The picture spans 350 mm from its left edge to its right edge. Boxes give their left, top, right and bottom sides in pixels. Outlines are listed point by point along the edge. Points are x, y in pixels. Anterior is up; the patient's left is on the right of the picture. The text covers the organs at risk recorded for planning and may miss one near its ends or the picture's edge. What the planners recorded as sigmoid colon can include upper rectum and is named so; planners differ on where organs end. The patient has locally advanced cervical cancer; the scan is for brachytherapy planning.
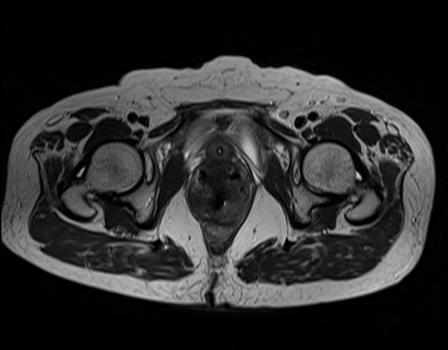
MRI of the female pelvis, axial T2 slice.
This image is taken near the center of the femoral heads. This slice includes the rectum and both femoral heads. The rectum is 23 x 16 mm in width and depth here. In this plane the right femoral head is 48 mm across and the left 45 mm.
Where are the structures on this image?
The rectum lies at box left=203, top=221, right=231, bottom=241.
Right femoral head: box left=85, top=143, right=143, bottom=191.
The left femoral head lies at box left=301, top=143, right=353, bottom=191.